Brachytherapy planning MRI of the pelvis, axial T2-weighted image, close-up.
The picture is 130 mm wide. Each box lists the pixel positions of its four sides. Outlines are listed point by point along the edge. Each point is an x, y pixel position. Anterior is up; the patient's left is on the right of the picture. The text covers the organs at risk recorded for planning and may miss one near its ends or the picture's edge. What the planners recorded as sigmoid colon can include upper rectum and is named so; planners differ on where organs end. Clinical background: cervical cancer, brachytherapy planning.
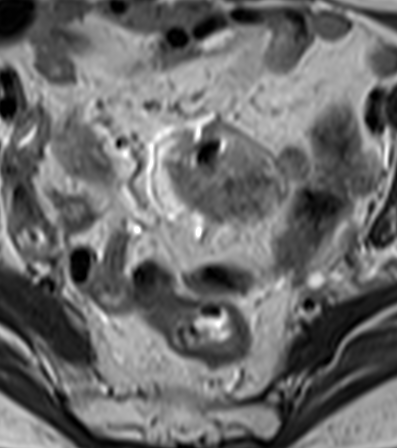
The upper rectum/sigmoid colon is seen across the midline.
Structures:
- Upper rectum/sigmoid colon: box left=134, top=264, right=243, bottom=354